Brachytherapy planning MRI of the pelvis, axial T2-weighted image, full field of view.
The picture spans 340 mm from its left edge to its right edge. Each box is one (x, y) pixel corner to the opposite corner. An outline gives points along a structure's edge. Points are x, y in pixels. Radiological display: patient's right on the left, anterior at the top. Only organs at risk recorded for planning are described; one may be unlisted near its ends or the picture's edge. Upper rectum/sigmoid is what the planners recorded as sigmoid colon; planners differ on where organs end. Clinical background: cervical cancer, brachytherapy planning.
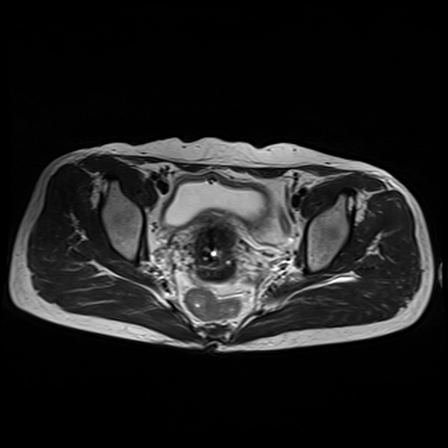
Level: about 2.5 cm above the center of the femoral heads. Organs at risk on this image: the urinary bladder and the rectum. The urinary bladder is 84 x 44 mm in width and depth on this image.
The urinary bladder occupies outline 207,172 216,172 238,184 254,182 265,186 269,193 269,206 265,214 256,221 249,221 226,210 209,209 179,228 165,228 160,223 160,217 163,205 174,189 175,179 182,174.
The rectum occupies outline 191,289 203,289 210,291 217,300 238,298 240,310 231,318 200,319 185,304 185,294.